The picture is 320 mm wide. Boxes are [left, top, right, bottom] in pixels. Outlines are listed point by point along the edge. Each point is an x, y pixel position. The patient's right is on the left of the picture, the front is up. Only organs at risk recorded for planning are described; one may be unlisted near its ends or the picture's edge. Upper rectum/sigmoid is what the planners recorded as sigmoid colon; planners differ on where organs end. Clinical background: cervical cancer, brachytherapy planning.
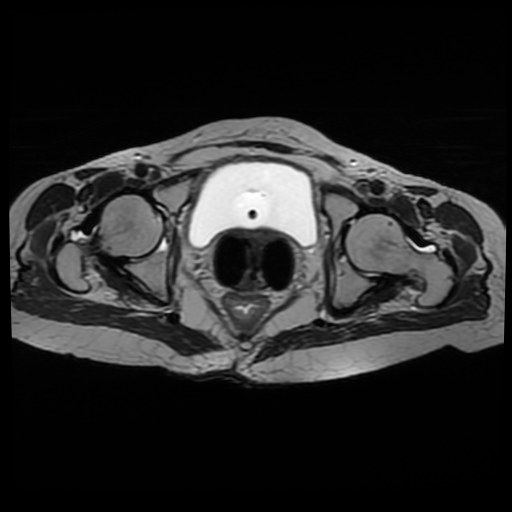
Pelvic MRI, axial T2-weighted image, whole slice.
Level: about 1 cm below the center of the femoral heads. This slice includes the urinary bladder and the rectum. The urinary bladder is 8.3 x 5.9 cm in width and depth on this image. The urinary bladder and the rectum lie 34 mm apart at their closest.
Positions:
- Urinary bladder: outline 234,154 272,156 306,168 317,201 313,243 301,245 277,229 229,229 215,234 201,247 194,247 186,240 187,216 200,172 212,161
- Rectum: outline 235,292 264,295 269,301 268,308 248,328 238,326 223,303 227,294